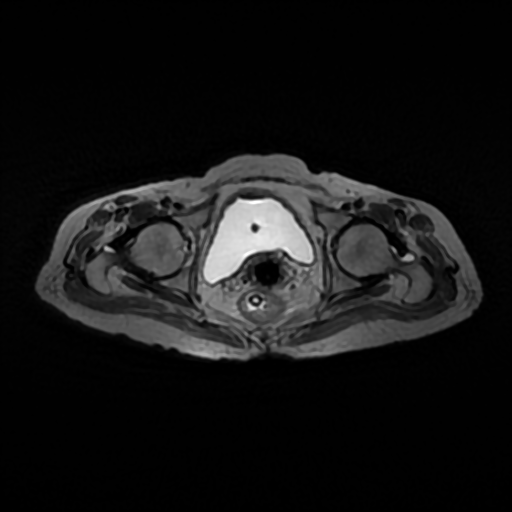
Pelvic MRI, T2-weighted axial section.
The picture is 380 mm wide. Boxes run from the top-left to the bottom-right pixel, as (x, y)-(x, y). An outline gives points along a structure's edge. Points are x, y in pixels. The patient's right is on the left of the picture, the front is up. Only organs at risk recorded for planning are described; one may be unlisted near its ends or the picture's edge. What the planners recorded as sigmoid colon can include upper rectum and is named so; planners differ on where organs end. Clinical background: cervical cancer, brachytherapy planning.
Level: near the center of the femoral heads. The bladder is 8.5 x 7.4 cm in width and depth on this image. A gap of 15 mm separates the bladder from the rectum on this image.
On this image:
- Bladder: outline (244, 185) (272, 190) (287, 199) (299, 212) (315, 246) (316, 257) (309, 263) (298, 263) (280, 249) (256, 252) (233, 276) (208, 284) (202, 275) (202, 265) (212, 230) (225, 200)
- Rectum: outline (252, 288) (273, 294) (281, 299) (284, 303) (283, 311) (275, 318) (265, 321) (247, 319) (239, 309) (239, 301) (243, 294)